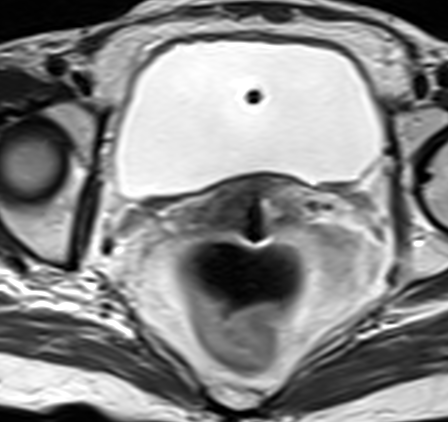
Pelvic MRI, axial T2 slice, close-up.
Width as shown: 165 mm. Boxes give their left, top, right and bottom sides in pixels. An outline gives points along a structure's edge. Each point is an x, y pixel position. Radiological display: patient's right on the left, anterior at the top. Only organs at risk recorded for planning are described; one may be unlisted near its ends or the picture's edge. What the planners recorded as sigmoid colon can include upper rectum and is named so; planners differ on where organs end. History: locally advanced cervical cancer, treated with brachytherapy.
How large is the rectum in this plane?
The rectum is 47 x 46 mm in width and depth here.
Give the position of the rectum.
Box left=179, top=243, right=306, bottom=368.
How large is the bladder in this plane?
The urinary bladder is 101 x 62 mm in width and depth on this image.
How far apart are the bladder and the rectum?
The urinary bladder and the rectum lie 18 mm apart at their closest.
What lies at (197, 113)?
Urinary bladder.